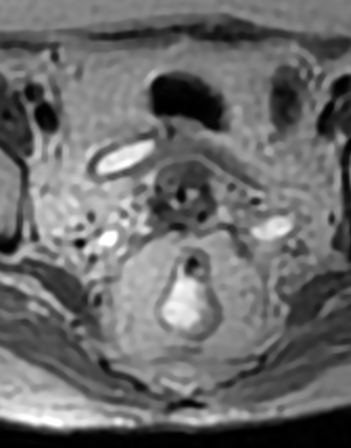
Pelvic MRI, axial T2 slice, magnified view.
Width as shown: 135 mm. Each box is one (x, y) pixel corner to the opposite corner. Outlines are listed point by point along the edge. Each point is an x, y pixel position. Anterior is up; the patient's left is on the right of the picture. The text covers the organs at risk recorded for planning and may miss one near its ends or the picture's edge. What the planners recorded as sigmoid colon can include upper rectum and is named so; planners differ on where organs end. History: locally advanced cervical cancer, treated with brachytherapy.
The bladder is 66 x 20 mm in width and depth on this image.
[{"name": "bladder", "at": "outline 140,132 168,132 216,138 234,151 255,170 257,176 255,180 245,182 220,163 188,151 168,153 117,178 97,178 90,174 88,163 103,147 113,140 124,140"}, {"name": "rectum", "at": "outline 186,247 207,251 214,262 214,291 222,310 222,322 207,337 182,337 166,328 155,316 155,305"}]